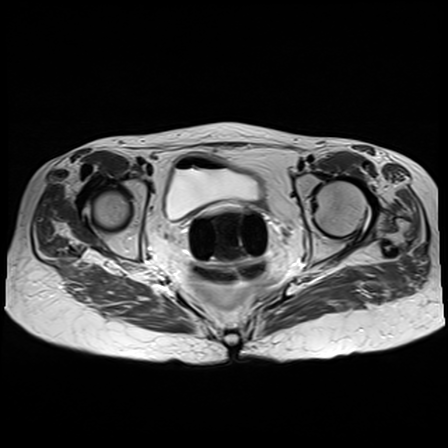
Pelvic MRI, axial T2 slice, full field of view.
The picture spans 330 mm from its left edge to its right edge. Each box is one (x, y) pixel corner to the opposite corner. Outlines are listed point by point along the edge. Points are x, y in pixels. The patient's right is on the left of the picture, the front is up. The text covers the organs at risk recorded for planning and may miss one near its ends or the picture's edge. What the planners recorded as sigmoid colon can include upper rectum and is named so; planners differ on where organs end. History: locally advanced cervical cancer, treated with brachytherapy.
The slice passes about 1 cm cranial to the center of the femoral heads. The rectum measures 62 x 39 mm (width x depth).
The bladder is seen at outline 195,151 217,156 233,165 258,174 265,182 266,206 261,207 247,200 214,200 175,220 168,219 164,200 174,163.
Rectum: outline 261,258 269,265 263,282 245,293 230,310 217,310 206,304 186,282 186,268 192,262 230,265 249,263.
The right femoral head is seen at outline 109,193 121,195 126,202 126,213 116,226 105,226 95,217 97,202.
Left femoral head: outline 331,182 352,184 364,198 364,210 360,220 350,230 340,234 326,231 315,220 318,209 317,196.